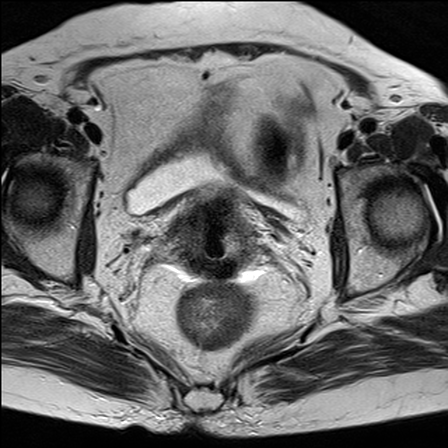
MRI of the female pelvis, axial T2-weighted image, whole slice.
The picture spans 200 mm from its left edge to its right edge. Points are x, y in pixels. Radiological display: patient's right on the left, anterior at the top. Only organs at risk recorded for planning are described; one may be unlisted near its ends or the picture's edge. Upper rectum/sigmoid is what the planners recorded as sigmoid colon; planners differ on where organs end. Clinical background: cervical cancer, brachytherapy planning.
The slice passes about 1 cm above the center of the femoral heads. This slice includes the urinary bladder, the rectum and both femoral heads. The urinary bladder is 83 x 62 mm in width and depth on this image. The rectum measures 33 x 30 mm (width x depth).
Positions:
- Urinary bladder: (161, 182)
- Rectum: (212, 315)
- Right femoral head: (35, 198)
- Left femoral head: (395, 214)